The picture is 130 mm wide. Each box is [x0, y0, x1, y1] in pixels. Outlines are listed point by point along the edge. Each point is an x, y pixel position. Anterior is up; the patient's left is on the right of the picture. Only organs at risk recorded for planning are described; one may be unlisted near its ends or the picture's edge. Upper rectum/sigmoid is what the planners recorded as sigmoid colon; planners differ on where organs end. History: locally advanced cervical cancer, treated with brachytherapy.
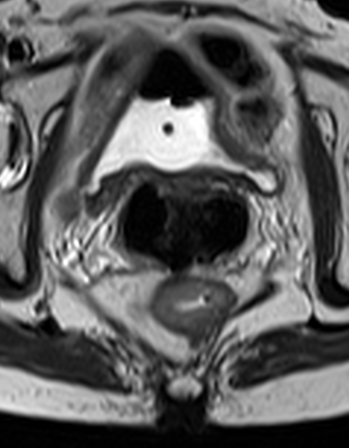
Pelvic MRI, axial T2 slice, close-up.
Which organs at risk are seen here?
Organs at risk on this slice: the urinary bladder and the rectum.
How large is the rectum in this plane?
The rectum measures 3.1 x 2.4 cm (width x depth).
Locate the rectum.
Outline 177,277 215,280 233,295 233,307 207,339 180,330 154,309 154,286 160,280.
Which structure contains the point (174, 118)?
Urinary bladder.
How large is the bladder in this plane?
The urinary bladder is 7.8 x 6.5 cm in width and depth on this image.